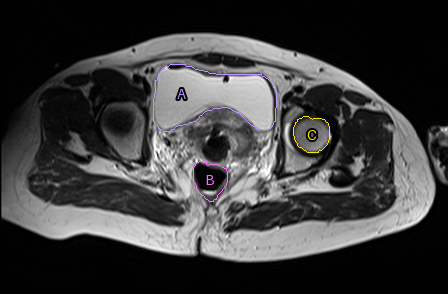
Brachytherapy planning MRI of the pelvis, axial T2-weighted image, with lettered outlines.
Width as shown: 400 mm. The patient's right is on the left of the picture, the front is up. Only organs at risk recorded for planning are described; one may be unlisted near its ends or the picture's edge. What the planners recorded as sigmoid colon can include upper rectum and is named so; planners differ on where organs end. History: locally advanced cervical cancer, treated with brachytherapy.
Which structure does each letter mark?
A: bladder
B: rectum
C: left femoral head
Level: about 1 cm above the center of the femoral heads. The bladder measures 11.1 x 6.0 cm (width x depth).